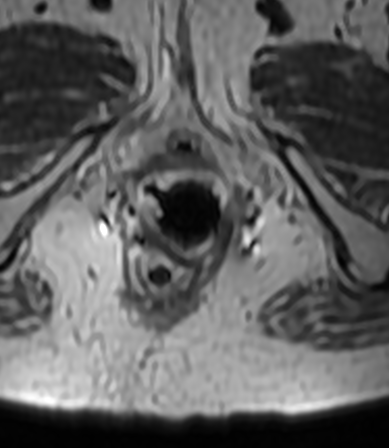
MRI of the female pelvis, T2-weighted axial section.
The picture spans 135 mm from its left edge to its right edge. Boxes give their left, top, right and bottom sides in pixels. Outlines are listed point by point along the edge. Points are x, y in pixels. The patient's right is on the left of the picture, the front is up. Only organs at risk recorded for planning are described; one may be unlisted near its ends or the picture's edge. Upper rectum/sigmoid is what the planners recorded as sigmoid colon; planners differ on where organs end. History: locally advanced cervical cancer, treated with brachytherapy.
The rectum is 25 x 22 mm in width and depth here.
On this image:
- Rectum: outline (136, 238) (152, 244) (165, 256) (198, 267) (200, 275) (194, 292) (182, 300) (157, 300) (148, 296) (138, 281) (132, 256) (130, 244)